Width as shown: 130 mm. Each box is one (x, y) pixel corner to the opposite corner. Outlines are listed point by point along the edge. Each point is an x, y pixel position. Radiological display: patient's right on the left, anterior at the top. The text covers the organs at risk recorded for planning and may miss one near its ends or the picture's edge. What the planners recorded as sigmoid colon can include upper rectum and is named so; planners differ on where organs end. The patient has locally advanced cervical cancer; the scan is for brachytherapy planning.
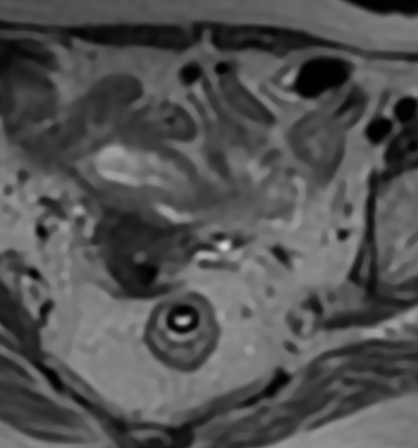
Brachytherapy planning MRI of the pelvis, axial T2 slice, close-up.
This slice includes the urinary bladder and the rectum. The rectum is 2.2 x 2.3 cm in width and depth here.
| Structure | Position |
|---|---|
| urinary bladder | outline 185,63 199,65 209,91 254,134 252,146 232,151 230,170 223,178 216,175 206,156 206,132 178,77 |
| rectum | outline 178,295 204,297 211,304 216,340 204,359 194,366 168,364 158,359 146,345 146,323 154,309 161,302 |